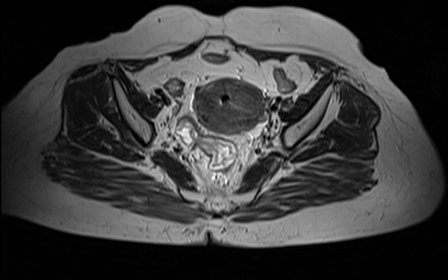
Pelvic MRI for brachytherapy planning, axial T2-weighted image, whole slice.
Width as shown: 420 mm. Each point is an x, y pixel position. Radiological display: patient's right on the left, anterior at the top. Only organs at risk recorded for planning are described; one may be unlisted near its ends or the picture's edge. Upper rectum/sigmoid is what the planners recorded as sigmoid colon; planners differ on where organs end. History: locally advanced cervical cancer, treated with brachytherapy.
Level: about 4.5 cm cranial to the center of the femoral heads. Organs at risk on this slice: the upper rectum/sigmoid. The upper rectum/sigmoid lies across the midline.
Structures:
- Upper rectum/sigmoid: (221, 151)